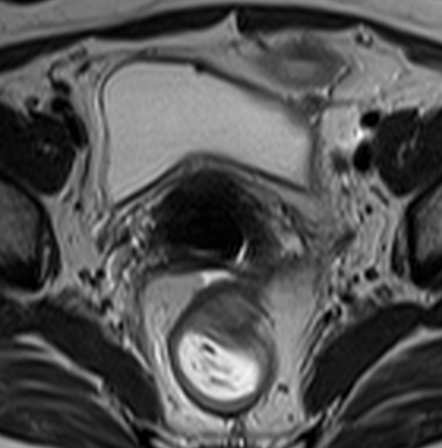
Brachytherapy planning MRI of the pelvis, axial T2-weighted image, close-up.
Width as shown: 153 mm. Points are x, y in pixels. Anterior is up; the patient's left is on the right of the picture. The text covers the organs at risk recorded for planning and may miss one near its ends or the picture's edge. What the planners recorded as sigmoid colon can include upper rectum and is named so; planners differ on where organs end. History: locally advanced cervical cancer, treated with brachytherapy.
This slice includes the bladder and the rectum. The bladder measures 74 x 50 mm (width x depth).
[{"name": "bladder", "at": "(159, 115)"}, {"name": "rectum", "at": "(216, 336)"}]